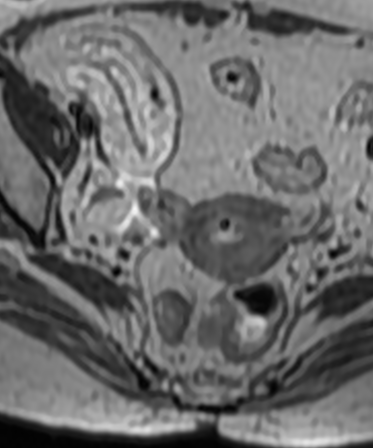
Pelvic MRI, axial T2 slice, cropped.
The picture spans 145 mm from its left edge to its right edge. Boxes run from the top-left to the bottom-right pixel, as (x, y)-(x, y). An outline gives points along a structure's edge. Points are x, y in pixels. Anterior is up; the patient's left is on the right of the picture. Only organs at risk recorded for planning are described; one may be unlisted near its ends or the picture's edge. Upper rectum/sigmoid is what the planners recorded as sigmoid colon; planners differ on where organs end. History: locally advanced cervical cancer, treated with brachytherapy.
This slice cuts the upper rectum/sigmoid colon in two places.
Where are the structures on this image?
The upper rectum/sigmoid colon (part 1) is seen at outline (165, 293) (182, 295) (190, 307) (188, 319) (173, 340) (161, 334) (155, 315) (155, 303).
The upper rectum/sigmoid colon (part 2) occupies outline (268, 276) (276, 278) (278, 282) (276, 287) (282, 295) (285, 311) (274, 334) (260, 352) (235, 361) (217, 346) (198, 344) (198, 315) (221, 287).